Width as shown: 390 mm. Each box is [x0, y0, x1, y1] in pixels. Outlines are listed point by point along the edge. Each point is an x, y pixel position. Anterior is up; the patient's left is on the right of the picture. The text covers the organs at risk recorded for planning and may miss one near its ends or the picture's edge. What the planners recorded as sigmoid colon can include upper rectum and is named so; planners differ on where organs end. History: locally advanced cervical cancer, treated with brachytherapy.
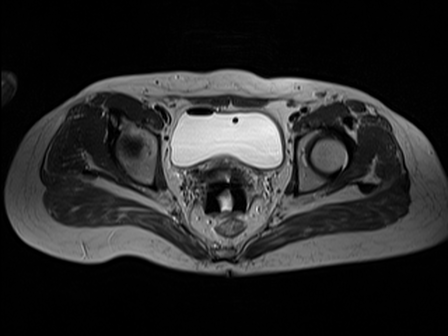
Pelvic MRI for brachytherapy planning, axial T2 slice.
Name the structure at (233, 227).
Rectum.
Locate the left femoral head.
Outline 324,139 339,140 346,147 346,160 336,170 319,170 311,160 311,150.
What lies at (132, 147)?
Right femoral head.
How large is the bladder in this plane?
The bladder is 101 x 55 mm in width and depth on this image.
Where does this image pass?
Level: about 2 cm above the center of the femoral heads.
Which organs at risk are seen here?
Organs at risk on this slice: the bladder, the rectum and both femoral heads.